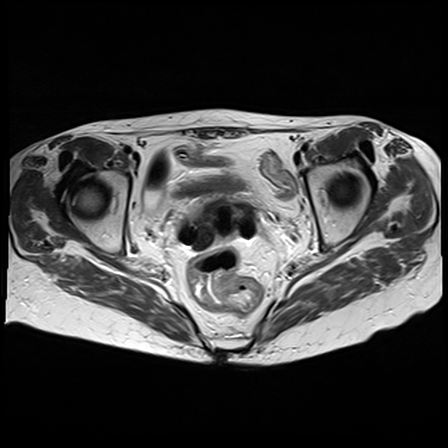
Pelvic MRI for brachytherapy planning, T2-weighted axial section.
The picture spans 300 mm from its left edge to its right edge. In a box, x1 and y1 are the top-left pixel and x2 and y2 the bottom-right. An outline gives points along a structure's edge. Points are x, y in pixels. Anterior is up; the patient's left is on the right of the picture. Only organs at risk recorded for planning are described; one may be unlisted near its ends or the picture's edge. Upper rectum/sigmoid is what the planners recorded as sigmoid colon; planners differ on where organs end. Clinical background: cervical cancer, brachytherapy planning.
Level: about 2.5 cm above the center of the femoral heads. The bladder appears as two separate parts on this slice.
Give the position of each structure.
The bladder (part 1) occupies outline 188,142 195,142 200,146 200,149 205,153 228,158 231,163 228,165 219,167 199,167 184,164 175,160 171,154 171,149 175,144.
Bladder (part 2): outline 228,172 238,175 245,182 245,189 242,192 217,192 191,199 182,199 172,193 172,191 184,179 188,181 193,178 223,175.
Rectum: outline 214,247 233,248 240,256 238,273 254,277 262,286 261,300 245,314 206,308 191,290 186,266 195,256.
The right femoral head lies at outline 86,186 90,186 101,196 100,207 91,213 81,212 76,205 77,196.